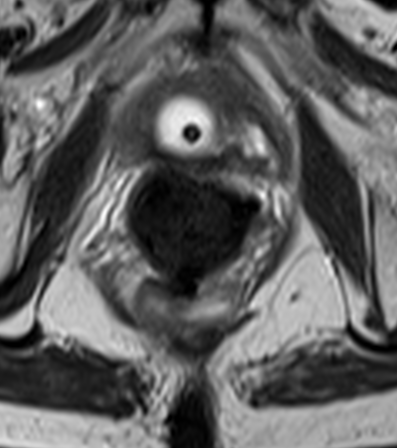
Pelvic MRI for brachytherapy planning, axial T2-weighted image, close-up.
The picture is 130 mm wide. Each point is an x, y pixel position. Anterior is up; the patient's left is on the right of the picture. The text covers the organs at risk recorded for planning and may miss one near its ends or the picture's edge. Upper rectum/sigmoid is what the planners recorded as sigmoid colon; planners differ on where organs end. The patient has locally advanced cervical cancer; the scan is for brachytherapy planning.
The bladder measures 54 x 28 mm (width x depth). The rectum measures 34 x 21 mm (width x depth).
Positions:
- Bladder: (185, 115)
- Rectum: (195, 316)